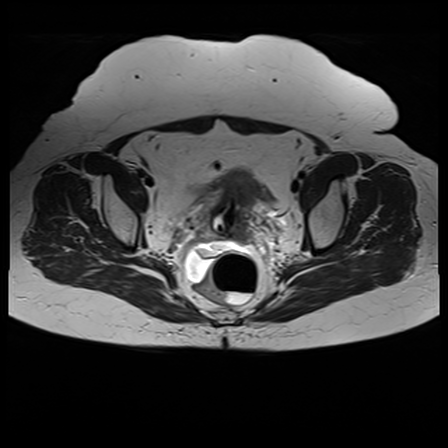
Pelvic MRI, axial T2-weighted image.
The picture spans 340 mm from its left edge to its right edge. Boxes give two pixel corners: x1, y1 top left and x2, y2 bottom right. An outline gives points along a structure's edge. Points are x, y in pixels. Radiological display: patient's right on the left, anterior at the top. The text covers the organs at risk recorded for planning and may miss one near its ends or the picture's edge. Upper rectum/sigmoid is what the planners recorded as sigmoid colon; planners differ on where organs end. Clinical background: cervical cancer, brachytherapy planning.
This image is taken about 3.5 cm cranial to the center of the femoral heads. Organs at risk on this slice: the urinary bladder and the rectum. The rectum measures 5.2 x 4.4 cm (width x depth).
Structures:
- Urinary bladder: box x1=211 y1=161 x2=220 y2=170
- Rectum: box x1=192 y1=249 x2=259 y2=306